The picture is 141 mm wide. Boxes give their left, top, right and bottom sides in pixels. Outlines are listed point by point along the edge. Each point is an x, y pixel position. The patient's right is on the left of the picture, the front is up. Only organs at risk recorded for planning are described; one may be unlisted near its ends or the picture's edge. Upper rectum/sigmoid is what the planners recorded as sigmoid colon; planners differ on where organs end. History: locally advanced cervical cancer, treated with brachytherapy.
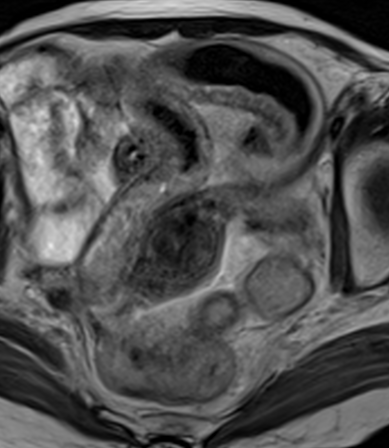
Brachytherapy planning MRI of the pelvis, axial T2-weighted image.
This slice cuts the upper rectum/sigmoid in two places.
On this image:
- Urinary bladder: box left=113, top=135, right=143, bottom=177
- Upper rectum/sigmoid (part 1): box left=97, top=293, right=238, bottom=401
- Upper rectum/sigmoid (part 2): box left=246, top=255, right=315, bottom=315